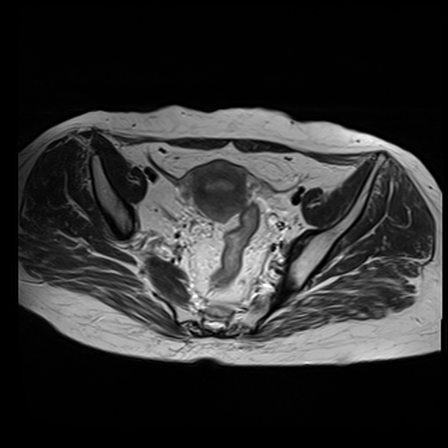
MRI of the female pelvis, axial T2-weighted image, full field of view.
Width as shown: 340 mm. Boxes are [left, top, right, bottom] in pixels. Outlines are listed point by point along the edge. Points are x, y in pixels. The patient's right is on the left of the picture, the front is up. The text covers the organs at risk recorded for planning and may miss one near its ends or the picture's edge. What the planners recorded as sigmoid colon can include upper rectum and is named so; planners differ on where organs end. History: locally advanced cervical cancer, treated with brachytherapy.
Level: about 4.5 cm above the center of the femoral heads. Organs at risk on this slice: the upper rectum/sigmoid colon.
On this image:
- Upper rectum/sigmoid colon: outline 252,202 256,205 256,210 259,213 256,226 258,228 244,247 241,262 234,276 226,284 214,286 210,282 210,277 221,263 221,258 226,249 226,234 240,226 241,214